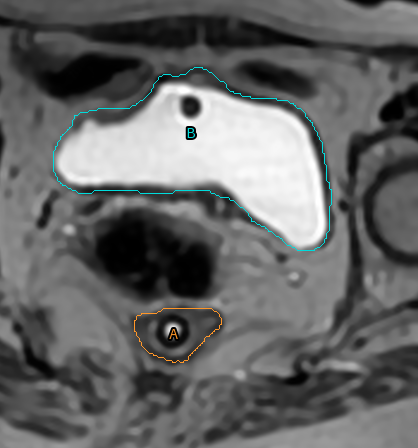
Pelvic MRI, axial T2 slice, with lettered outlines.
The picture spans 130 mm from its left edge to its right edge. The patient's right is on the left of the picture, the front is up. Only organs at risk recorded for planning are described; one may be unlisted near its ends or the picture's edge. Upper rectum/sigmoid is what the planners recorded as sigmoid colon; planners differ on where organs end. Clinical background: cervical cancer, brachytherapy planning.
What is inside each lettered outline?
A: rectum
B: urinary bladder
The rectum measures 27 x 17 mm (width x depth).